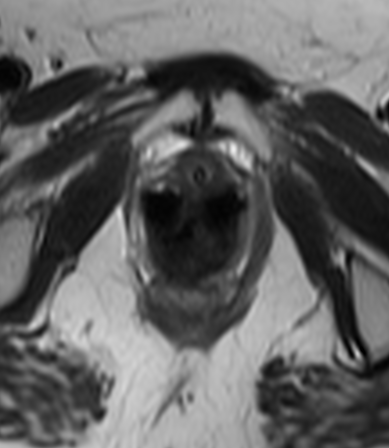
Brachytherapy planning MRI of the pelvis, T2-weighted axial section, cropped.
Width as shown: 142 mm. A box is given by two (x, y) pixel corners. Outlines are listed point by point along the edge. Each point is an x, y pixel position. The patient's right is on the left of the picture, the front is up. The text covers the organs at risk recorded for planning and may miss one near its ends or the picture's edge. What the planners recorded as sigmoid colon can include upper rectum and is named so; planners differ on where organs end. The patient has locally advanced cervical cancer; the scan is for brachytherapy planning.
The rectum is 28 x 13 mm in width and depth here.
The rectum lies at box (151, 280)-(225, 315).